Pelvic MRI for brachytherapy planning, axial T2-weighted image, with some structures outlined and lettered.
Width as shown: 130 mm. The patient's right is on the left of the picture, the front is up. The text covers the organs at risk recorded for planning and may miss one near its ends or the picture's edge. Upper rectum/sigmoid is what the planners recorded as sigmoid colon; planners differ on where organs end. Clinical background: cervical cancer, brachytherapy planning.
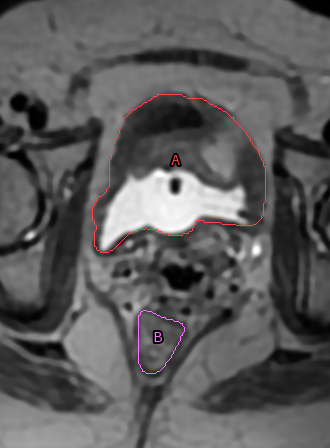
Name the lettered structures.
A: bladder
B: rectum